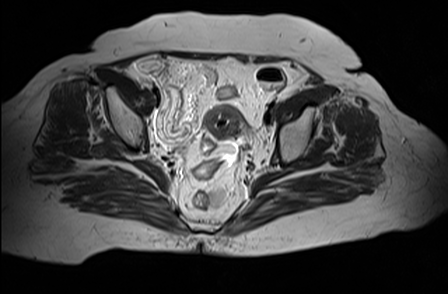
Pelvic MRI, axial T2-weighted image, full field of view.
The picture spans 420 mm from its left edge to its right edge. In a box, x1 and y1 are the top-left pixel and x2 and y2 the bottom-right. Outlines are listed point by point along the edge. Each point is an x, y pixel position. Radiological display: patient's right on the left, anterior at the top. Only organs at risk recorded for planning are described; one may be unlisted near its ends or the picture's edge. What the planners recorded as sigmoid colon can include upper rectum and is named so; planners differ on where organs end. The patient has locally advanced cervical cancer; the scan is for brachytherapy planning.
Level: about 3.5 cm cranial to the center of the femoral heads. Organs at risk on this image: the upper rectum/sigmoid. The upper rectum/sigmoid appears as two separate parts on this slice.
The upper rectum/sigmoid (part 1) is seen at box x1=193 y1=158 x2=222 y2=180.
Upper rectum/sigmoid (part 2): box x1=193 y1=192 x2=208 y2=208.